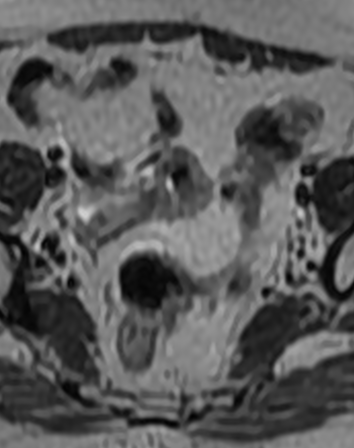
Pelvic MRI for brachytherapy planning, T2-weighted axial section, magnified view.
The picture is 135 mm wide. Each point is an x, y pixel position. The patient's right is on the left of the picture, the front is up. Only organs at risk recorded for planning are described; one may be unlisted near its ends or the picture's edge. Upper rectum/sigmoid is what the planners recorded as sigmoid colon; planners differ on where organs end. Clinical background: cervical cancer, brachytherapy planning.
Organs at risk on this image: the upper rectum/sigmoid colon.
Structures:
- Upper rectum/sigmoid colon: (152, 288)